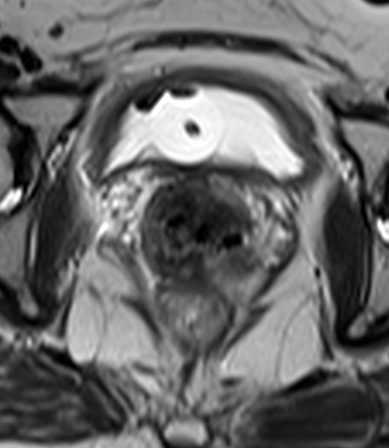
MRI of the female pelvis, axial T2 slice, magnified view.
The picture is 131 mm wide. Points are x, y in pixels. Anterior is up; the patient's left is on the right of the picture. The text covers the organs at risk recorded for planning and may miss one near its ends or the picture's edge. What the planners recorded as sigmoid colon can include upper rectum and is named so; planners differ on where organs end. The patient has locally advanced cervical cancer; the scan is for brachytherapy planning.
Organs at risk on this image: the urinary bladder and the rectum. The urinary bladder is 8.0 x 3.8 cm in width and depth on this image.
Urinary bladder: (235, 122).
The rectum lies at (197, 317).